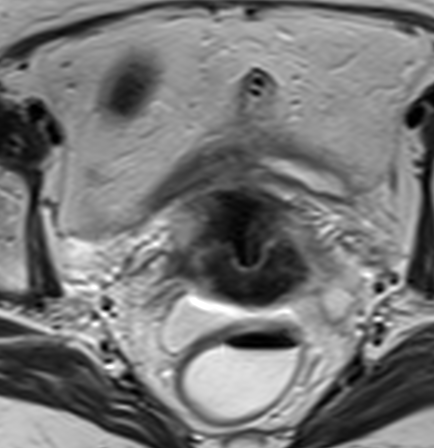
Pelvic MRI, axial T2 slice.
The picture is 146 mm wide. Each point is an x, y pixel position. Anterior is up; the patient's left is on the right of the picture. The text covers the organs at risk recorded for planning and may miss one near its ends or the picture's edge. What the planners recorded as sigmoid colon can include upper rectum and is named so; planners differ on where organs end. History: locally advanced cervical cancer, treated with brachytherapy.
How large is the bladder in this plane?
The bladder measures 71 x 47 mm (width x depth).
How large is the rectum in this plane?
The rectum measures 42 x 36 mm (width x depth).
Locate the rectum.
(231, 373).
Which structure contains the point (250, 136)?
Bladder.
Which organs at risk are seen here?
Organs at risk on this image: the bladder and the rectum.